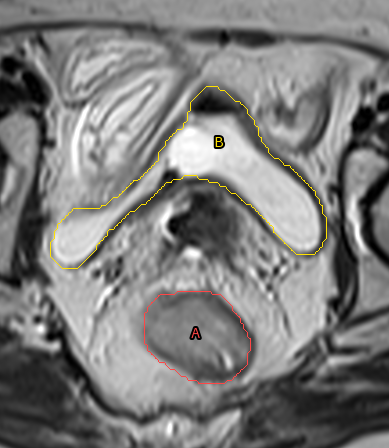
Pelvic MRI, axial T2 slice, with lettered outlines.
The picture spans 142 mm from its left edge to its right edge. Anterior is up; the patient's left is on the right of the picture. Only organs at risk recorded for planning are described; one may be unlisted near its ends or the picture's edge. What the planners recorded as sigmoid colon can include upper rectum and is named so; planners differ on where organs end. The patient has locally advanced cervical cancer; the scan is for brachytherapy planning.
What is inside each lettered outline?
A: rectum
B: urinary bladder